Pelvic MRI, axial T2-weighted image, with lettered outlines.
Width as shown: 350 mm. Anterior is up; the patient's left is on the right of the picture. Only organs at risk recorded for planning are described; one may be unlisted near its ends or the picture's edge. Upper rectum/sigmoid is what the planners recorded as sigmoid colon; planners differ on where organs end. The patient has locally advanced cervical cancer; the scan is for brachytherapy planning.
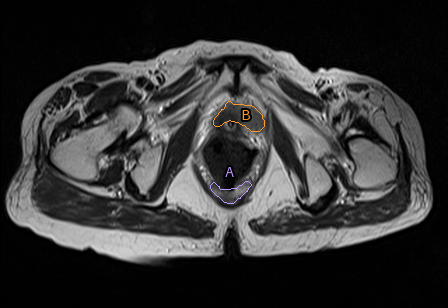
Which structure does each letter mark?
A: rectum
B: urinary bladder
The slice passes about 2.5 cm caudal to the center of the femoral heads.